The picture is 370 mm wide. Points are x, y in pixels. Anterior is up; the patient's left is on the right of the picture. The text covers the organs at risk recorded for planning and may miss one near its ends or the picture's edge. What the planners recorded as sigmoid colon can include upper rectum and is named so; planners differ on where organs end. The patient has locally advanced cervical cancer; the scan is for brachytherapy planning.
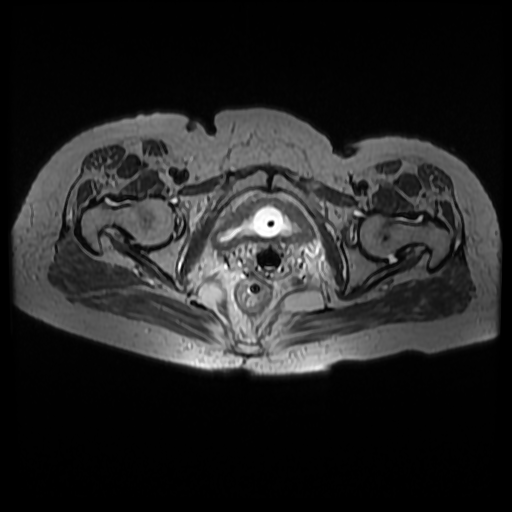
Pelvic MRI, axial T2-weighted image, whole slice.
The slice passes about 1 cm below the center of the femoral heads. The rectum is 2.7 x 3.0 cm in width and depth here. The urinary bladder and the rectum lie 23 mm apart at their closest.
Urinary bladder: (259, 217).
The rectum is seen at (252, 295).